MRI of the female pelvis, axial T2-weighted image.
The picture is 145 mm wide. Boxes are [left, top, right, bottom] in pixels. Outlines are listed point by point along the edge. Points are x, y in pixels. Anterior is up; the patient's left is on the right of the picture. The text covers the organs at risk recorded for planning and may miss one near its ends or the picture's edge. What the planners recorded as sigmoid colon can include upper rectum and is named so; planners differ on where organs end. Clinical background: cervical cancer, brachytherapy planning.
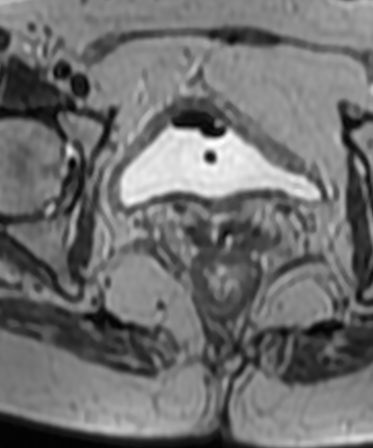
The urinary bladder is 8.4 x 4.6 cm in width and depth on this image. The urinary bladder and the rectum lie 21 mm apart at their closest.
[{"name": "urinary bladder", "at": "box [109, 97, 324, 213]"}, {"name": "rectum", "at": "box [191, 255, 258, 316]"}]